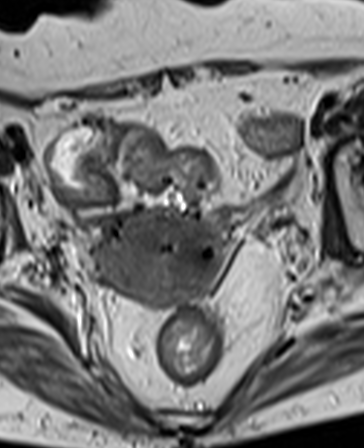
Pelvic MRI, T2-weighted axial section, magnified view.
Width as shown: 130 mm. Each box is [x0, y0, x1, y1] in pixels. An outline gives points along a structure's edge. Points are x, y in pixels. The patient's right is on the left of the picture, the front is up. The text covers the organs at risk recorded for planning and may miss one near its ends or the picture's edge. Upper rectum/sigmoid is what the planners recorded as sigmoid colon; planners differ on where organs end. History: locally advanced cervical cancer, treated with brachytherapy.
Organs at risk on this slice: the rectum. The rectum is 2.3 x 2.7 cm in width and depth here.
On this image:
- Rectum: outline 183,308 206,311 221,331 215,366 201,380 175,380 160,360 160,334